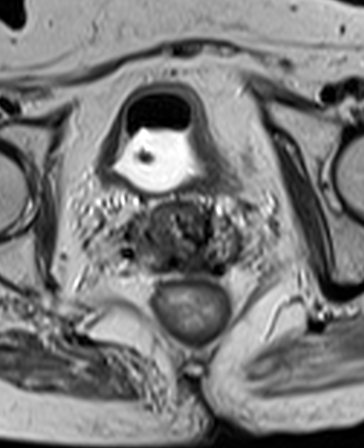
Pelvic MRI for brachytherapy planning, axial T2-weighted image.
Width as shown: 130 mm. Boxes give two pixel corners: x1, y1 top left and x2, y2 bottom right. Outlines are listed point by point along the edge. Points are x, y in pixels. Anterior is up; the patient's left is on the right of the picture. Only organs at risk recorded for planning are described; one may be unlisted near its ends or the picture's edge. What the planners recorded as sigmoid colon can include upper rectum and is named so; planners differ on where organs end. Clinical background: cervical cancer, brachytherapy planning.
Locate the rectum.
Outline 175,279 218,287 224,293 224,311 204,340 180,340 154,311 154,296 166,282.
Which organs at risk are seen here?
Organs at risk on this image: the bladder and the rectum.
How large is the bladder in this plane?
The bladder measures 52 x 39 mm (width x depth).
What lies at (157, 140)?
Bladder.
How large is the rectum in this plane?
The rectum measures 26 x 23 mm (width x depth).